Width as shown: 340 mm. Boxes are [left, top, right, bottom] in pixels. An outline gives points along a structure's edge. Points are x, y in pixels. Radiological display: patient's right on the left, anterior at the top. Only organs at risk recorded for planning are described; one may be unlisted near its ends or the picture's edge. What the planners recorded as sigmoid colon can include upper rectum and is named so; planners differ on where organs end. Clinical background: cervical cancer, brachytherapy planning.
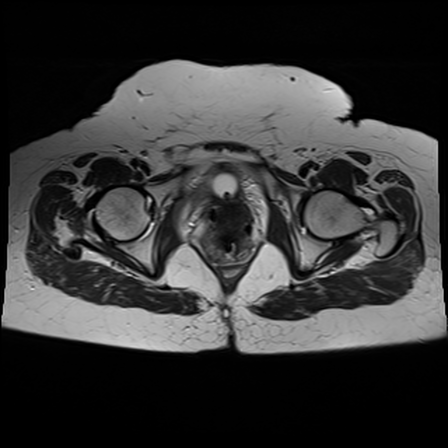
MRI of the female pelvis, axial T2 slice, whole slice.
The slice passes near the center of the femoral heads. The rectum measures 20 x 11 mm (width x depth). The urinary bladder and the rectum lie 47 mm apart at their closest.
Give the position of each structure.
The urinary bladder lies at outline 221,163 233,164 237,168 240,174 241,192 235,198 226,199 205,196 186,217 184,214 184,209 189,195.
The rectum lies at outline 238,265 242,265 245,269 234,277 226,277 220,273 220,270 223,268 227,266 237,266.
The right femoral head occupies outline 119,186 135,189 142,196 143,207 149,217 149,224 139,235 132,240 116,240 111,237 101,228 95,217 97,206 102,196 111,189.